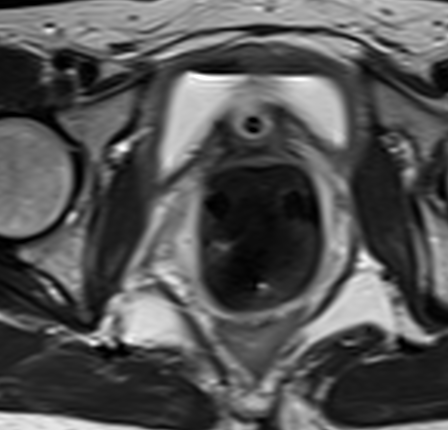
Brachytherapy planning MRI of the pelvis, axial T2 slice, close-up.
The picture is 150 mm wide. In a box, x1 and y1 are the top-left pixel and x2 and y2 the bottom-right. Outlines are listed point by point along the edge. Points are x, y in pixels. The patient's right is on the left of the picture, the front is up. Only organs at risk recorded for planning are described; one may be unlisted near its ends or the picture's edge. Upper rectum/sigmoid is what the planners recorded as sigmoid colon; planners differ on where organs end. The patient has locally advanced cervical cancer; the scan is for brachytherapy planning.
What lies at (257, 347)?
Rectum.
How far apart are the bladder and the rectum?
The bladder and the rectum lie 49 mm apart at their closest.
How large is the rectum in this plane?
The rectum is 29 x 23 mm in width and depth here.
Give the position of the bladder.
Outline 214,54 298,60 332,69 350,97 350,143 344,149 322,149 285,115 267,140 245,140 217,122 190,162 168,183 159,183 156,134 168,81 180,63.
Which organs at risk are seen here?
This slice includes the bladder and the rectum.